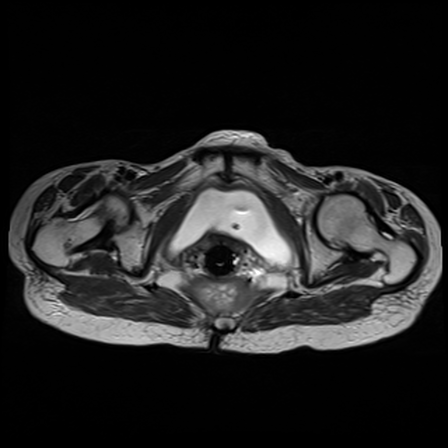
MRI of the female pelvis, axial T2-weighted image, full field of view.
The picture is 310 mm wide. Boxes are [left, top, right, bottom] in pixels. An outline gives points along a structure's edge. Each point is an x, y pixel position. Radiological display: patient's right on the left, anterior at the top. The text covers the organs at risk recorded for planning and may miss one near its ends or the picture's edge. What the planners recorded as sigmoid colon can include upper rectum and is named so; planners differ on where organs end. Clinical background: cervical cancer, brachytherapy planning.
This image is taken about 1.5 cm caudal to the center of the femoral heads. Organs at risk on this image: the bladder and the rectum. The bladder measures 89 x 58 mm (width x depth). The bladder and the rectum lie 20 mm apart at their closest.
The bladder lies at outline 209,186 255,192 265,203 272,223 291,247 290,263 282,269 273,268 245,242 216,230 202,235 177,256 165,258 164,248 170,235 192,200.
Rectum: outline 198,279 241,282 248,286 249,297 241,307 235,310 214,310 192,297 191,286.